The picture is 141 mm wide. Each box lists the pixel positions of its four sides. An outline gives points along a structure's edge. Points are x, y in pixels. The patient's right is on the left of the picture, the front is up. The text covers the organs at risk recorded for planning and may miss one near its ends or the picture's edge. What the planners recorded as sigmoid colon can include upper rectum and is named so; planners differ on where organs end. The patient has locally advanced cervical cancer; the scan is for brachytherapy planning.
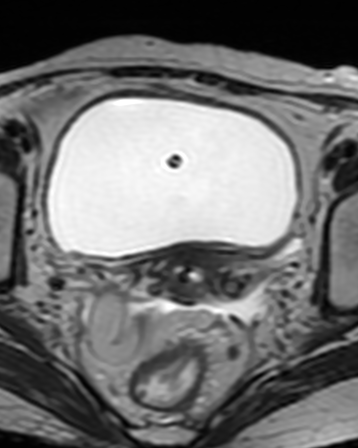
Pelvic MRI for brachytherapy planning, axial T2-weighted image, cropped.
Organs at risk on this image: the urinary bladder and the rectum. The urinary bladder is 10.1 x 6.8 cm in width and depth on this image.
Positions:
- Urinary bladder: outline (118, 89) (239, 105) (279, 129) (295, 152) (301, 180) (295, 218) (284, 239) (261, 250) (188, 246) (109, 261) (64, 254) (53, 242) (45, 215) (56, 140) (75, 113)
- Rectum: outline (183, 338) (199, 343) (204, 351) (204, 370) (196, 392) (177, 410) (153, 410) (134, 402) (131, 395) (134, 371)